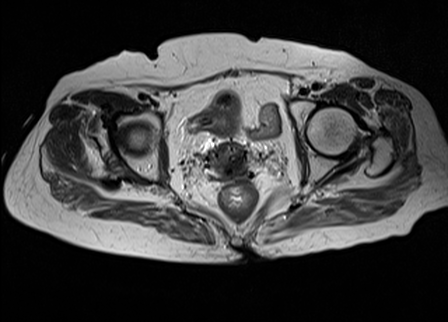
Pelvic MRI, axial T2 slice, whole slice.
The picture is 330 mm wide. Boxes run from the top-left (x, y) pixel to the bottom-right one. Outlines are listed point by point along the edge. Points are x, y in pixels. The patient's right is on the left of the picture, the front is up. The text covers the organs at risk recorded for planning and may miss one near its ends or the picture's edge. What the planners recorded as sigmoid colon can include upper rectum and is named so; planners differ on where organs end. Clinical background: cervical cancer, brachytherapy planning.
The slice passes near the widest part of the femoral heads. This slice includes the bladder, the rectum and both femoral heads. The rectum is 2.9 x 3.0 cm in width and depth here. The bladder and the rectum lie 34 mm apart at their closest.
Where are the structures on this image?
The bladder lies at box (185, 88) to (240, 136).
The rectum is seen at box (220, 182) to (258, 222).
The right femoral head is seen at box (123, 127) to (149, 150).
Left femoral head: box (308, 108) to (355, 153).